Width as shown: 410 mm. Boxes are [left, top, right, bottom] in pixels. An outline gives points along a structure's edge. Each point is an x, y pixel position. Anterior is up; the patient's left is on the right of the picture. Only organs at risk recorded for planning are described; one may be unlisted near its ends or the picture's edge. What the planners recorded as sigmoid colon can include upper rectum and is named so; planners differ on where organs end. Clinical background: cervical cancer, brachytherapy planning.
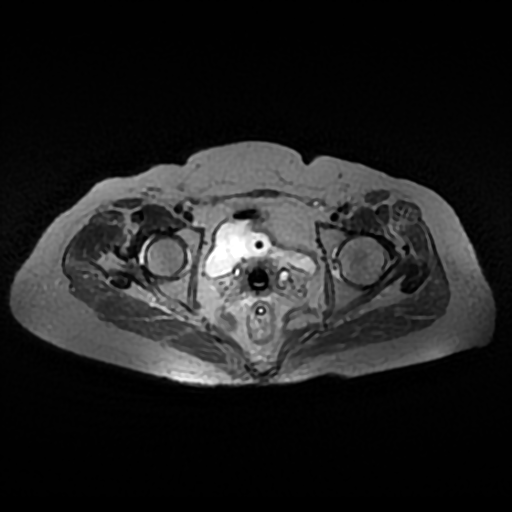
Pelvic MRI for brachytherapy planning, T2-weighted axial section, whole slice.
The slice passes near the widest part of the femoral heads. The bladder measures 9.5 x 5.7 cm (width x depth). The rectum is 2.2 x 3.6 cm in width and depth here. On this section the femoral heads are 3.5 cm (right) and 4.1 cm (left) across.
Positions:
- Bladder: outline 248,209 267,212 266,225 283,246 317,254 320,266 318,275 310,277 273,257 260,256 244,261 224,277 206,277 202,267 212,247 214,227 223,218
- Rectum: outline 259,300 269,303 273,309 272,335 264,344 251,342 246,331 248,314
- Right femoral head: outline 162,238 178,240 184,250 184,256 181,264 174,272 167,276 156,276 151,273 148,267 147,252 155,241
- Left femoral head: outline 357,237 374,238 384,248 383,266 376,278 369,282 351,282 341,272 338,254 342,247